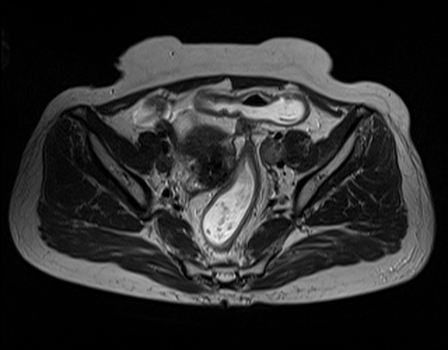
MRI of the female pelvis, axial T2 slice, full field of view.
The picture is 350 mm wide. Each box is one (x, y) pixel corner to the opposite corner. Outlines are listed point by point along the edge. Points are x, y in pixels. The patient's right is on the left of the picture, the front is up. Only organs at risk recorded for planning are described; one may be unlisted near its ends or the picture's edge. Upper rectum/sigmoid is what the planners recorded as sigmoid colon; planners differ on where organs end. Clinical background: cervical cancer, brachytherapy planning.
Level: about 5.5 cm above the center of the femoral heads. Organs at risk on this slice: the urinary bladder and the upper rectum/sigmoid. The upper rectum/sigmoid is seen across the midline.
The urinary bladder occupies box (174, 111) to (195, 139).
The upper rectum/sigmoid lies at box (200, 141) to (259, 247).